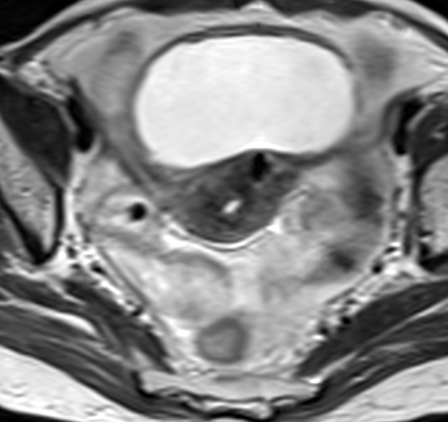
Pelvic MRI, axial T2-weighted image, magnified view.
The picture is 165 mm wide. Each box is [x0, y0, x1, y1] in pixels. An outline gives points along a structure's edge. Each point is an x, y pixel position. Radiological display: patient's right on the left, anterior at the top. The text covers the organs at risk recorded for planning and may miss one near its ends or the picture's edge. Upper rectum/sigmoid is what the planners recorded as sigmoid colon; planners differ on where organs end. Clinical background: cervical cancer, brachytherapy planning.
Organs at risk on this image: the urinary bladder and the upper rectum/sigmoid. The upper rectum/sigmoid is seen across the midline. The upper rectum/sigmoid comes within 2 mm of the urinary bladder.
The urinary bladder occupies outline 202,26 297,26 331,37 353,60 361,85 350,138 325,155 264,146 225,155 194,171 155,169 135,135 135,85 166,46.
The upper rectum/sigmoid lies at outline 359,149 381,155 389,171 389,211 375,244 345,278 269,317 233,364 213,361 194,325 90,238 96,205 116,191 135,191 157,230 183,250 222,258 255,252 292,238 303,227 317,174.